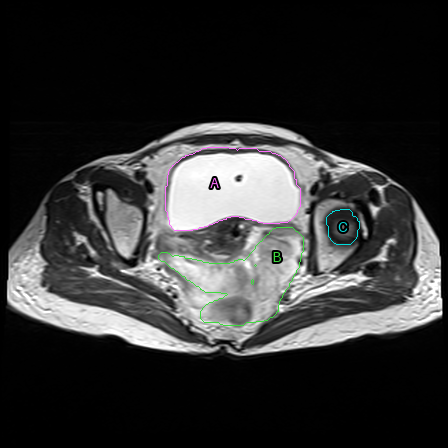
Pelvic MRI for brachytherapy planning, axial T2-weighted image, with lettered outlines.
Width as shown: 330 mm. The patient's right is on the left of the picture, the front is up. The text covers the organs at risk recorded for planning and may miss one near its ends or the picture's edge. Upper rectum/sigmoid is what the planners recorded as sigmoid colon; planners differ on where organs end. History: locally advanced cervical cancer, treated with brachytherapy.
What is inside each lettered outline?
A: bladder
B: upper rectum/sigmoid
C: left femoral head
Level: about 2 cm cranial to the center of the femoral heads. The upper rectum/sigmoid lies across the midline. The upper rectum/sigmoid lies 3 mm from the bladder.